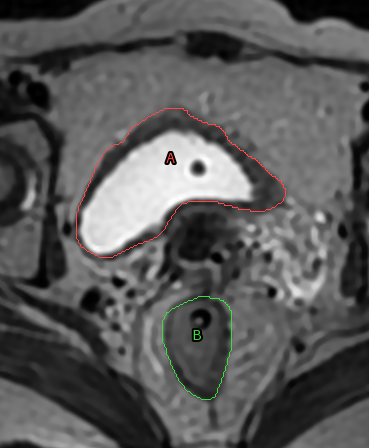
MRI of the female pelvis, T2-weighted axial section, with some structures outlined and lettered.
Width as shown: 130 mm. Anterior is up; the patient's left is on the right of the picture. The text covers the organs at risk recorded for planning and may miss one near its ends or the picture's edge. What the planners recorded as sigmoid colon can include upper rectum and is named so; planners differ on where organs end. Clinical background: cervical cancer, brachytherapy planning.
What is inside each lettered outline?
A: bladder
B: rectum
The rectum is 2.5 x 3.7 cm in width and depth here. The bladder and the rectum lie 25 mm apart at their closest.